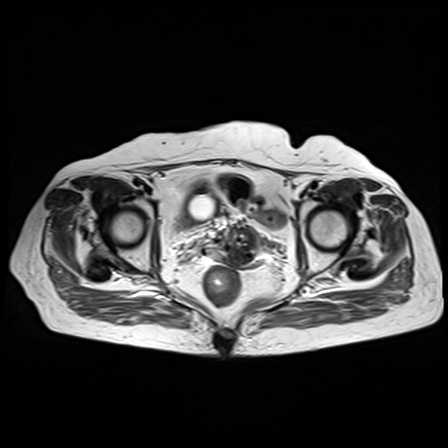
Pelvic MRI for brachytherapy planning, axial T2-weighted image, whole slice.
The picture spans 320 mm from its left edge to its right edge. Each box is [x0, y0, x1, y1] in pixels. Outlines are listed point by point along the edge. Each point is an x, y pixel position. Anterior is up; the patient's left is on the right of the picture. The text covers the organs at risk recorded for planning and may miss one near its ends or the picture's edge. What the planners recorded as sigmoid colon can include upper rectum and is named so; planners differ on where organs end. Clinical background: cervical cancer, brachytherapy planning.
The slice passes about 1 cm above the center of the femoral heads. Organs at risk on this image: the bladder, the rectum and both femoral heads. The rectum measures 28 x 30 mm (width x depth). A gap of 32 mm separates the bladder from the rectum on this image.
The bladder is seen at outline 200,181 212,189 227,209 228,214 226,217 220,214 210,217 202,223 188,226 172,235 170,230 175,216 189,193.
The rectum is seen at outline 212,266 230,268 238,275 240,289 227,307 214,307 202,289 202,277.
The right femoral head occupies outline 119,210 133,210 142,217 143,228 133,242 118,242 108,234 108,221.
The left femoral head lies at outline 322,210 335,210 345,219 346,223 345,237 335,247 319,245 312,238 311,223 315,216.